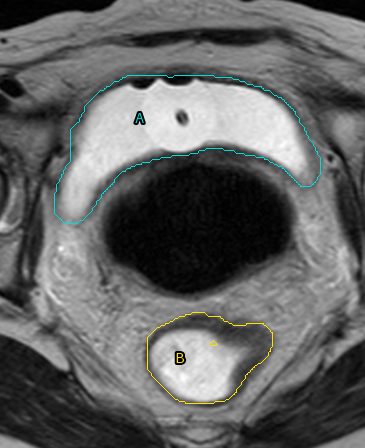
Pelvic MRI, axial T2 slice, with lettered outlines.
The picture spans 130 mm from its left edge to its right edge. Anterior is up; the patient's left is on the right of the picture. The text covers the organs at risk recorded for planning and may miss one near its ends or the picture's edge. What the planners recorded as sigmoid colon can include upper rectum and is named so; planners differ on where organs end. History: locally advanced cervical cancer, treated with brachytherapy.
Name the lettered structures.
A: urinary bladder
B: rectum